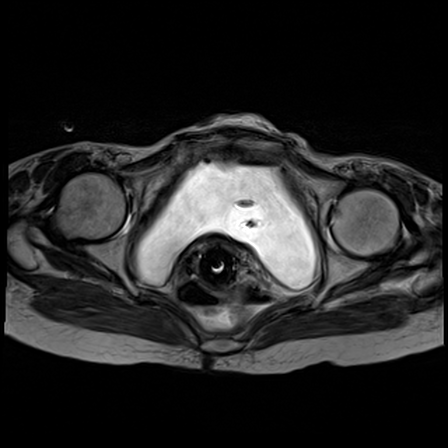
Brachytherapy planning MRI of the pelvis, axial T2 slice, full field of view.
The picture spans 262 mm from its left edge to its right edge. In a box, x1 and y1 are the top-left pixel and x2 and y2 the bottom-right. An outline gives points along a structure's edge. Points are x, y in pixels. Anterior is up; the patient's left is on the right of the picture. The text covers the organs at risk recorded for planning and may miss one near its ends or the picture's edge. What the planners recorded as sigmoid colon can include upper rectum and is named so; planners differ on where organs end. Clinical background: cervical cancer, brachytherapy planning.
The slice passes near the center of the femoral heads. In this plane the right femoral head is 46 mm across and the left 42 mm.
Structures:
- Urinary bladder: outline 226,143 262,151 293,182 308,217 322,235 321,266 314,283 310,287 289,289 263,265 251,245 213,231 185,248 163,286 139,286 126,268 126,252 156,198 181,165
- Rectum: outline 182,283 195,283 220,293 262,289 272,298 272,305 266,311 251,315 228,329 210,331 177,298 177,290
- Right femoral head: outline 87,171 112,175 128,193 126,217 108,238 69,238 58,224 59,199 65,186
- Left femoral head: outline 354,189 381,191 398,207 396,235 377,252 347,251 335,240 339,206